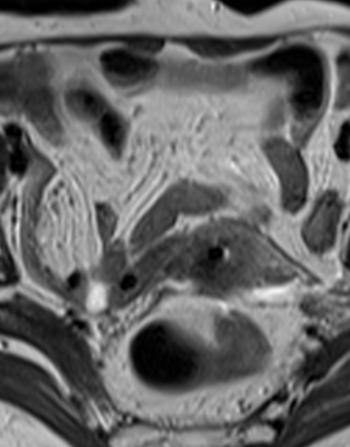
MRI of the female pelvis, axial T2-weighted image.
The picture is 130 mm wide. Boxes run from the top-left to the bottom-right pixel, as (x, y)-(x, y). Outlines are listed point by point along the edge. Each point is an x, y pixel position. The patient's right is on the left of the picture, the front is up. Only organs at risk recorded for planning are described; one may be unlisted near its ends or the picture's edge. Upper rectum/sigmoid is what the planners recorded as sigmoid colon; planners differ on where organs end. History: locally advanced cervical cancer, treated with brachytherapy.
The rectum is 5.2 x 3.5 cm in width and depth here.
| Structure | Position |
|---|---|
| rectum | outline (176, 299) (243, 313) (268, 341) (268, 363) (254, 377) (215, 385) (179, 391) (146, 385) (132, 371) (132, 343) (148, 318) |